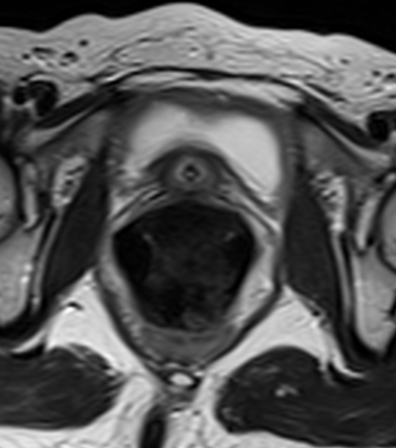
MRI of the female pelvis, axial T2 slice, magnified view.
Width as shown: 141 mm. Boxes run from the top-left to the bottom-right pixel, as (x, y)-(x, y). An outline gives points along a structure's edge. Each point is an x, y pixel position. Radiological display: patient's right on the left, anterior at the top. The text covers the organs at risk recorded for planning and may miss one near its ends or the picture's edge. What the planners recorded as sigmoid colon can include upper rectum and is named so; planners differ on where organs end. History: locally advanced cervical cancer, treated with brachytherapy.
This slice includes the bladder and the rectum. The bladder measures 6.1 x 3.9 cm (width x depth). A gap of 47 mm separates the bladder from the rectum on this image.
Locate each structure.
The bladder occupies box (116, 92)-(285, 202).
The rectum occupies box (140, 328)-(226, 363).